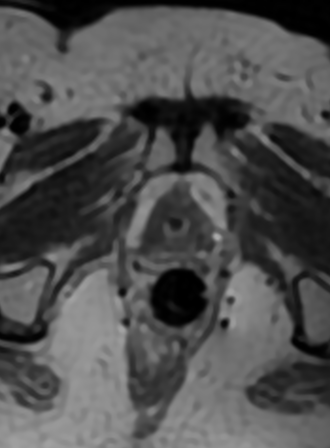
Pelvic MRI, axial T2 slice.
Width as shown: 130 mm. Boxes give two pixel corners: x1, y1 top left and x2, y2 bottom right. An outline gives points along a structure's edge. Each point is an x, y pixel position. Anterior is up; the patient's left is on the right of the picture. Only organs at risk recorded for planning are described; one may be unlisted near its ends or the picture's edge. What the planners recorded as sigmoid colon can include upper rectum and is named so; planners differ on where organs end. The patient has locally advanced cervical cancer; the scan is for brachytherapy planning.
Organs at risk on this slice: the bladder. The bladder measures 27 x 25 mm (width x depth).
The bladder occupies outline 176,185 185,187 208,218 212,236 208,242 193,248 150,246 144,240 148,218 155,202.